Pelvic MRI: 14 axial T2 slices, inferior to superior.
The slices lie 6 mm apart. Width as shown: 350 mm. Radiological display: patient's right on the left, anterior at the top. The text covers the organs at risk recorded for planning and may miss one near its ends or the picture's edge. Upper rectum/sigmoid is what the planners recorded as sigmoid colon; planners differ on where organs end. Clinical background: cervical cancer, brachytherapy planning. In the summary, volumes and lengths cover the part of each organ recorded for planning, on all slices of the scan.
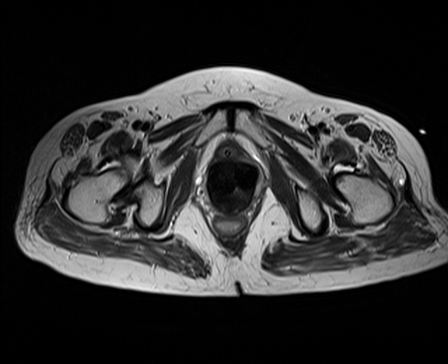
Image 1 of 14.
Level: about 2 cm below the center of the femoral heads. This slice includes the rectum.
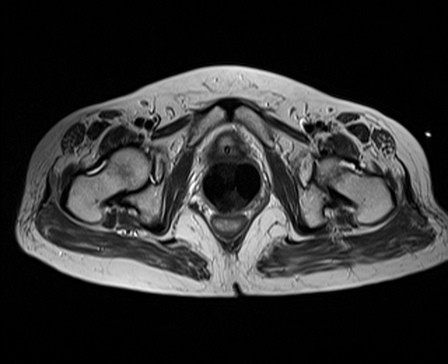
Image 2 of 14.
Level: about 1.5 cm caudal to the center of the femoral heads. Organs at risk on this slice: the urinary bladder and the rectum.
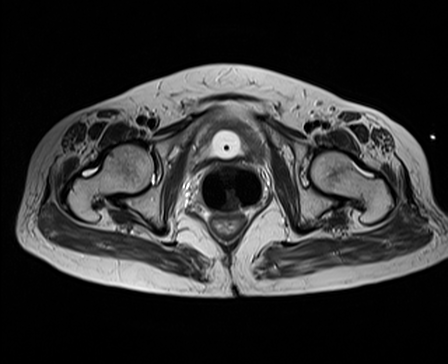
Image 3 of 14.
The slice passes about 1 cm below the center of the femoral heads. Organs at risk on this image: the urinary bladder and the rectum. The urinary bladder measures 60 x 40 mm (width x depth).
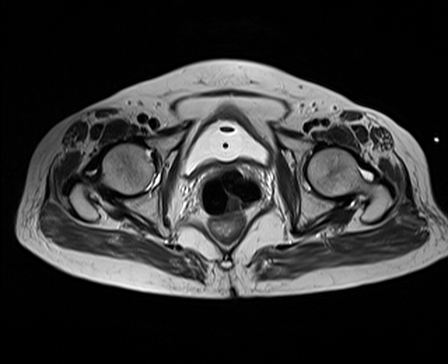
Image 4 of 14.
This image is taken near the widest part of the femoral heads. Organs at risk on this slice: the urinary bladder and the rectum. The urinary bladder and the rectum lie 38 mm apart at their closest.
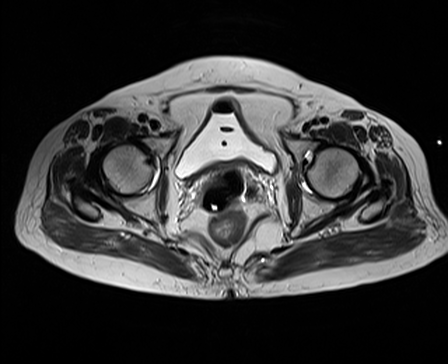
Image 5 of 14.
The slice passes near the widest part of the femoral heads. Organs at risk on this slice: the urinary bladder, the rectum and both femoral heads.
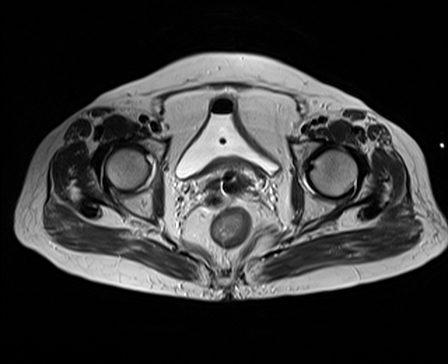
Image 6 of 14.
This image is taken about 1 cm above the center of the femoral heads. Organs at risk on this image: the urinary bladder, the rectum and both femoral heads. The urinary bladder measures 84 x 69 mm (width x depth). A gap of 32 mm separates the urinary bladder from the rectum on this image.
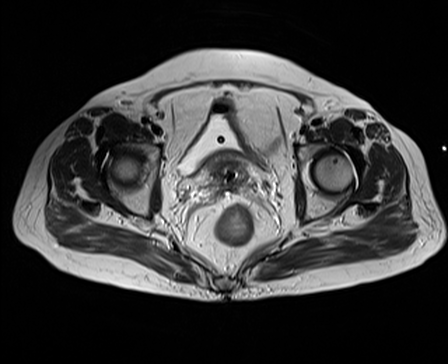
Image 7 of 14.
The slice passes about 1.5 cm cranial to the center of the femoral heads. Organs at risk on this slice: the urinary bladder, the rectum and both femoral heads.
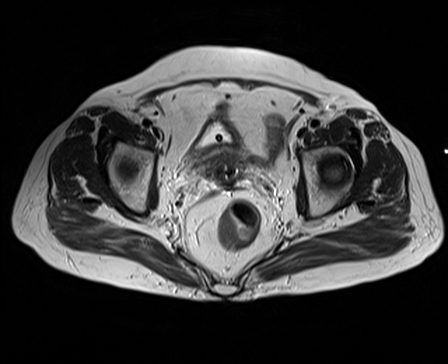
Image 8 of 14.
This image is taken about 2 cm above the center of the femoral heads. Organs at risk on this image: the urinary bladder and the rectum. The urinary bladder is 48 x 50 mm in width and depth on this image.
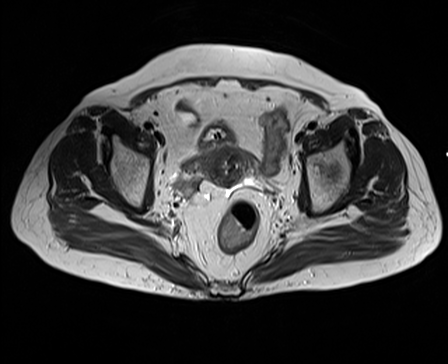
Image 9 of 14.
This image is taken about 2.5 cm cranial to the center of the femoral heads. Organs at risk on this image: the urinary bladder and the rectum.
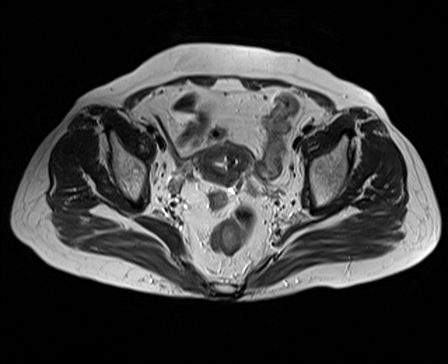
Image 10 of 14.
The slice passes about 3 cm cranial to the center of the femoral heads. Organs at risk on this image: the urinary bladder and the rectum.
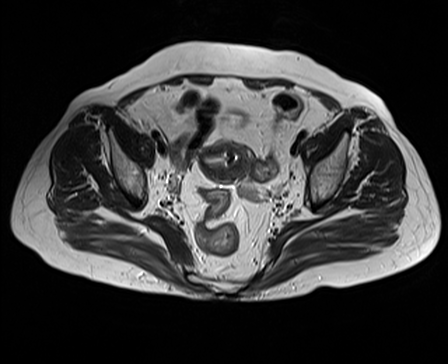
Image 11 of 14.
The slice passes about 4 cm above the center of the femoral heads. Organs at risk on this slice: the upper rectum/sigmoid.
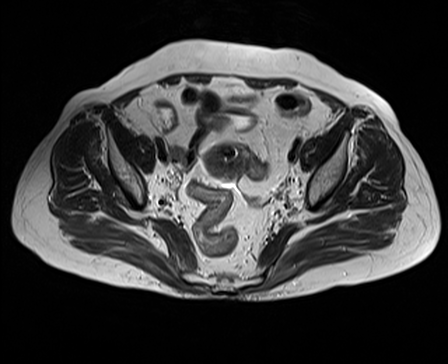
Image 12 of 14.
The slice passes about 4.5 cm above the center of the femoral heads. Organs at risk on this image: the upper rectum/sigmoid.
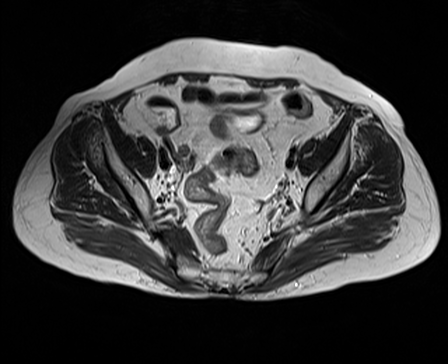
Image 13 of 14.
Level: about 5 cm cranial to the center of the femoral heads. Organs at risk on this image: the upper rectum/sigmoid. The upper rectum/sigmoid is seen to the patient's right of the midline.
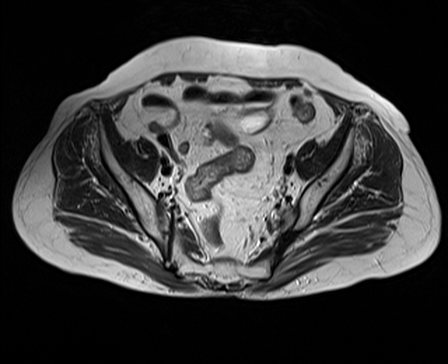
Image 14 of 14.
The slice passes about 5.5 cm cranial to the center of the femoral heads. Organs at risk on this slice: the upper rectum/sigmoid. The upper rectum/sigmoid lies across the midline.
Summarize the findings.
Urinary bladder, as recorded: about 76 mL, 5.4 cm tall. The recorded part of the rectum is 6.3 cm tall, about 40 mL. Upper rectum/sigmoid, recorded part: about 32 mL over 2.4 cm in height. The rectum is deepest on image 9 (44 mm front to back). The femoral heads are widest near image 5.